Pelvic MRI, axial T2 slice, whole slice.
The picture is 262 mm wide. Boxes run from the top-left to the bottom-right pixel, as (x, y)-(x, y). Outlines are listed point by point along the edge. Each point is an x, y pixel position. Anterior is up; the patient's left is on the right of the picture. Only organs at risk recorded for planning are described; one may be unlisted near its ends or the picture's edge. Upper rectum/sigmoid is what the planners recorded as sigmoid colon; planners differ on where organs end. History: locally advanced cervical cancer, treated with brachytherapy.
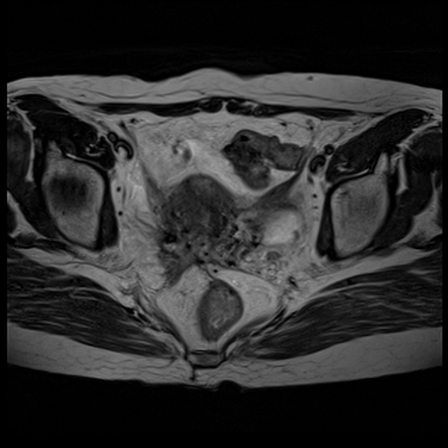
The slice passes about 2.5 cm cranial to the center of the femoral heads. The rectum measures 27 x 34 mm (width x depth).
The bladder lies at outline (275, 203) (298, 209) (304, 217) (304, 224) (294, 238) (280, 245) (269, 247) (262, 242) (261, 233) (269, 209).
Rectum: outline (216, 282) (228, 282) (233, 284) (240, 296) (244, 312) (233, 326) (226, 328) (213, 339) (205, 339) (199, 333) (200, 298) (206, 289).